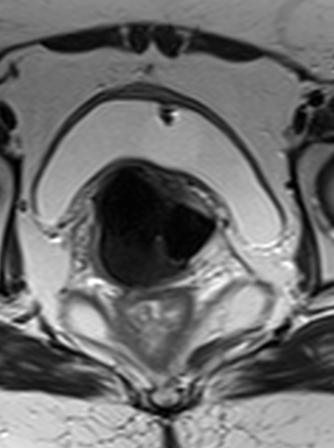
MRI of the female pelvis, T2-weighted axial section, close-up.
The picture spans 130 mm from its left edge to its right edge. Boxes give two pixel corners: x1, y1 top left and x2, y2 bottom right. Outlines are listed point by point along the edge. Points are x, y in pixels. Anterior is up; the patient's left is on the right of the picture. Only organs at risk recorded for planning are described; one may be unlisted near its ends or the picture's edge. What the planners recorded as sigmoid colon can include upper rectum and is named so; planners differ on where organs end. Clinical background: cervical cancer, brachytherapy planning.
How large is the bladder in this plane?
The urinary bladder measures 98 x 63 mm (width x depth).
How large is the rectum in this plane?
The rectum is 31 x 32 mm in width and depth here.
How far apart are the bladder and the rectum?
A gap of 30 mm separates the urinary bladder from the rectum on this image.
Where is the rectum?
Box x1=115 y1=287 x2=193 y2=367.
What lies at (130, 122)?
Urinary bladder.